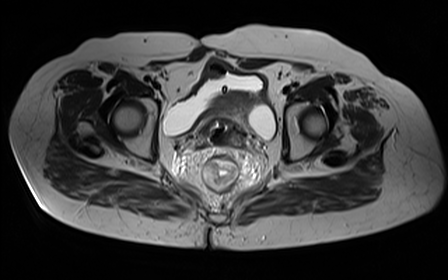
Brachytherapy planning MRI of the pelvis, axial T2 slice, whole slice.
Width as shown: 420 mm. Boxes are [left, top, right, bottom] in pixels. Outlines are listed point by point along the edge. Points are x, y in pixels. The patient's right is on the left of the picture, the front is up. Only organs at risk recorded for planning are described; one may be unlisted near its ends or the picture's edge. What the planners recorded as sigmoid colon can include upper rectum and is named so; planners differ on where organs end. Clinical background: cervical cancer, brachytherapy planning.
This image is taken about 1 cm cranial to the center of the femoral heads.
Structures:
- Urinary bladder: outline 212,56 234,69 259,73 268,79 268,93 277,121 277,132 270,142 258,135 242,118 224,112 205,115 179,136 167,136 163,132 163,121 167,112 199,81 205,62
- Rectum: outline 214,154 227,154 238,167 238,175 226,192 209,189 202,181 202,167
- Right femoral head: outline 123,107 130,107 139,112 139,123 130,130 121,129 115,122 116,111
- Left femoral head: outline 311,114 317,115 324,121 324,128 317,135 312,135 305,129 305,119